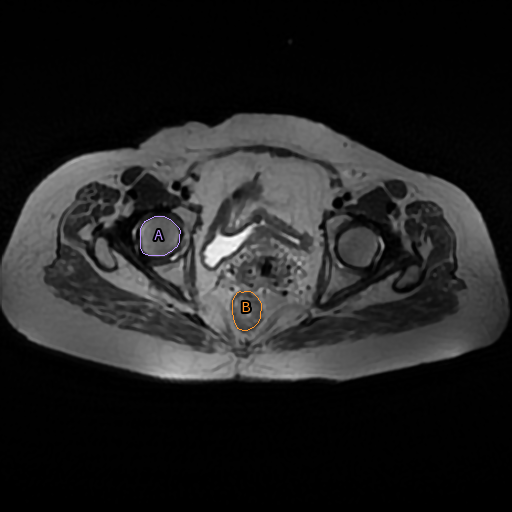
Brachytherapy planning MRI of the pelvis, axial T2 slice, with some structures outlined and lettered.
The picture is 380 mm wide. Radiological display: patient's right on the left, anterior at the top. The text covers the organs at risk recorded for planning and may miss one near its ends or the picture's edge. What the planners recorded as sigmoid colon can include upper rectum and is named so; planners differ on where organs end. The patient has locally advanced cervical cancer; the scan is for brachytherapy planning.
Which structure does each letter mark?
A: right femoral head
B: rectum
The slice passes about 0.5 cm above the center of the femoral heads. The bladder is 83 x 71 mm in width and depth on this image.